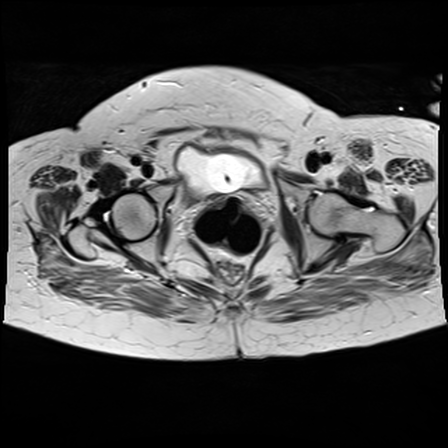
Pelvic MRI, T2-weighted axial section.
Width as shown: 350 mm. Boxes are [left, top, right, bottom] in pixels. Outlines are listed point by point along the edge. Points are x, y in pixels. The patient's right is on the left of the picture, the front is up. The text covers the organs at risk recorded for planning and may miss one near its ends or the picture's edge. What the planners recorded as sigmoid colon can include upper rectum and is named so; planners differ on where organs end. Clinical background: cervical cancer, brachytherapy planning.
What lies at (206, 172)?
Bladder.
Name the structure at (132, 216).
Right femoral head.
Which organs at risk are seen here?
This slice includes the bladder, the rectum and the right femoral head.
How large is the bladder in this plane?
The bladder measures 72 x 46 mm (width x depth).
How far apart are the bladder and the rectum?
The bladder and the rectum lie 48 mm apart at their closest.
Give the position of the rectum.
Outline 220,261 223,262 231,262 233,263 240,263 242,265 244,269 238,282 235,283 230,283 223,279 216,268 217,262.